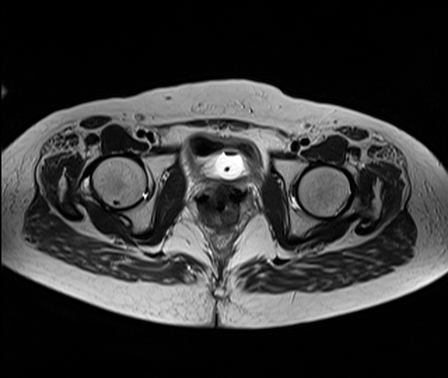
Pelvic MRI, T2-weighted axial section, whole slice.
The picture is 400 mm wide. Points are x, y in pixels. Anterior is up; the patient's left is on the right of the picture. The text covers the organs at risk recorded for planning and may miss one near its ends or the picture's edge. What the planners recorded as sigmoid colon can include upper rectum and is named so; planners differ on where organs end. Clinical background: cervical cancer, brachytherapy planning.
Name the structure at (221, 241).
Rectum.
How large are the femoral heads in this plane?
In this plane the right femoral head is 51 mm across and the left 48 mm.
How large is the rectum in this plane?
The rectum measures 25 x 19 mm (width x depth).
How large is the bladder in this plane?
The bladder is 70 x 48 mm in width and depth on this image.
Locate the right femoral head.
(119, 182).
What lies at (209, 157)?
Bladder.